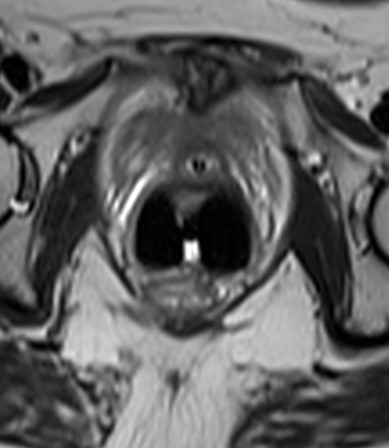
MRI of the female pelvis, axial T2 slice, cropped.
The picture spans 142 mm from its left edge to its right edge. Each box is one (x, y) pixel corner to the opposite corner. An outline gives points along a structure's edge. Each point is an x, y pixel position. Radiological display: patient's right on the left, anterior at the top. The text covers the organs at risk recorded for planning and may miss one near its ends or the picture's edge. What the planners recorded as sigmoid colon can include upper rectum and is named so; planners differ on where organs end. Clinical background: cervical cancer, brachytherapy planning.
The rectum measures 2.6 x 1.3 cm (width x depth).
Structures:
- Rectum: outline 152,281 206,285 213,292 213,303 202,314 170,314 145,296